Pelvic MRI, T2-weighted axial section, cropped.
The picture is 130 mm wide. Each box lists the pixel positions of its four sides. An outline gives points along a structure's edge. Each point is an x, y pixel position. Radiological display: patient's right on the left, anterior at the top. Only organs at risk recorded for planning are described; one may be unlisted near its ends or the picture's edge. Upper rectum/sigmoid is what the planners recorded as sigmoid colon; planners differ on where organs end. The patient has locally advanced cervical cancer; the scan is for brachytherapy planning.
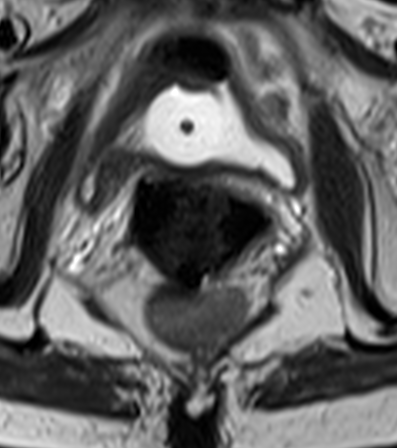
Organs at risk on this slice: the urinary bladder and the rectum. The urinary bladder is 72 x 59 mm in width and depth on this image. The rectum measures 33 x 25 mm (width x depth). A gap of 30 mm separates the urinary bladder from the rectum on this image.
The urinary bladder is seen at outline (165, 31) (205, 35) (229, 55) (239, 102) (296, 162) (292, 185) (222, 162) (148, 158) (122, 179) (102, 209) (78, 205) (95, 135) (122, 75) (138, 48).
The rectum lies at outline (158, 282) (172, 282) (189, 292) (239, 289) (245, 302) (242, 326) (215, 356) (189, 356) (172, 349) (148, 322) (148, 302).